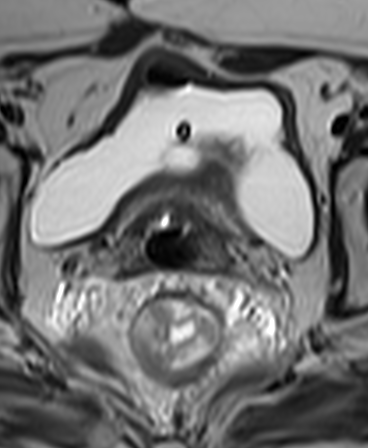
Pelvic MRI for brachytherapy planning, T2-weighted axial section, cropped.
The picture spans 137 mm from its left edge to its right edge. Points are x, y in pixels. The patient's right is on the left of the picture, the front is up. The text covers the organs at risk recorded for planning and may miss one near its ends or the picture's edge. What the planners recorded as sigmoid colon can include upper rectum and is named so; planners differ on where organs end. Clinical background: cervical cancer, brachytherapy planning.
Organs at risk on this image: the urinary bladder and the rectum. The urinary bladder is 109 x 80 mm in width and depth on this image. The rectum measures 34 x 35 mm (width x depth).
The urinary bladder is seen at (174, 118).
The rectum lies at (174, 336).